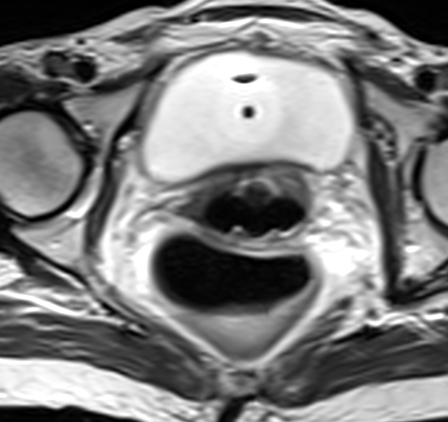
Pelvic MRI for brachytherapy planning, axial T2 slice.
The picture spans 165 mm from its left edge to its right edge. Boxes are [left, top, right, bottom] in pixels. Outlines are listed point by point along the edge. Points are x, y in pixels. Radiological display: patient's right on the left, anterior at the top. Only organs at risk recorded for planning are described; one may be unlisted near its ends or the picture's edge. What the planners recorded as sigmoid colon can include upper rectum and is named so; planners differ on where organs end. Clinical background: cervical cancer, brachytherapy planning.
The urinary bladder is 77 x 49 mm in width and depth on this image. The rectum is 67 x 46 mm in width and depth here.
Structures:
- Urinary bladder: box [140, 48, 348, 181]
- Rectum: box [140, 229, 320, 354]